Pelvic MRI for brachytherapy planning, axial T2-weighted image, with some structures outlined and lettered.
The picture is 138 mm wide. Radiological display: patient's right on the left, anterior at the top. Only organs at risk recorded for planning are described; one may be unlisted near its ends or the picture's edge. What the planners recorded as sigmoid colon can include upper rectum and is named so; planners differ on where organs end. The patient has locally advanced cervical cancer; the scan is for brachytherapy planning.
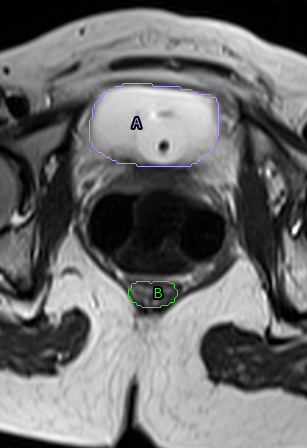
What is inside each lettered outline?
A: bladder
B: rectum
The rectum measures 2.2 x 1.2 cm (width x depth). A gap of 52 mm separates the bladder from the rectum on this image.